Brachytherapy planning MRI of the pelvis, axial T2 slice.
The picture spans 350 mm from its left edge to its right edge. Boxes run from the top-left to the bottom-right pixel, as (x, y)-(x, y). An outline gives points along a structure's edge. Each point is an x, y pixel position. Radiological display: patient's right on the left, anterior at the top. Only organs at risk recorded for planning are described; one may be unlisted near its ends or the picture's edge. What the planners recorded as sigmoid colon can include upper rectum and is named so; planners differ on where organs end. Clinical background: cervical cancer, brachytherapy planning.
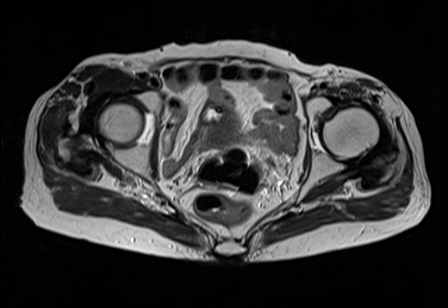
This image is taken about 1 cm cranial to the center of the femoral heads. The urinary bladder measures 19 x 19 mm (width x depth). The rectum is 44 x 24 mm in width and depth here. The urinary bladder and the rectum lie 55 mm apart at their closest.
[{"name": "urinary bladder", "at": "box (200, 101)-(223, 124)"}, {"name": "rectum", "at": "box (193, 193)-(248, 223)"}, {"name": "right femoral head", "at": "box (99, 102)-(140, 142)"}, {"name": "left femoral head", "at": "box (321, 108)-(378, 157)"}]